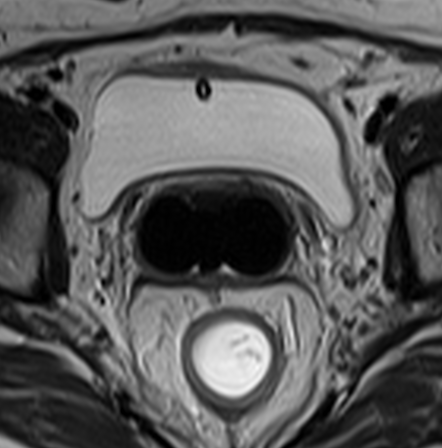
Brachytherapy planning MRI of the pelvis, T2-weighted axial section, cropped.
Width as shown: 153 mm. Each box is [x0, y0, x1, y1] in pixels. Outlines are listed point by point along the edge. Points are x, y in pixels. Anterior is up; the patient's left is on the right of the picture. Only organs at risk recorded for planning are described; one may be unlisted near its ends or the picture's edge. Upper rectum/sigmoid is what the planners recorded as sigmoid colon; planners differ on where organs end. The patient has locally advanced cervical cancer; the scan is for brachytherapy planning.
The bladder measures 95 x 57 mm (width x depth). The rectum measures 37 x 36 mm (width x depth).
The bladder occupies outline 131,61 216,61 232,71 279,77 317,99 345,134 355,216 333,222 292,178 235,175 134,181 99,216 90,216 83,210 83,159 96,137 93,105.
The rectum is seen at outline 219,307 251,311 276,330 276,339 288,352 288,364 254,408 216,408 187,380 187,330 197,317.